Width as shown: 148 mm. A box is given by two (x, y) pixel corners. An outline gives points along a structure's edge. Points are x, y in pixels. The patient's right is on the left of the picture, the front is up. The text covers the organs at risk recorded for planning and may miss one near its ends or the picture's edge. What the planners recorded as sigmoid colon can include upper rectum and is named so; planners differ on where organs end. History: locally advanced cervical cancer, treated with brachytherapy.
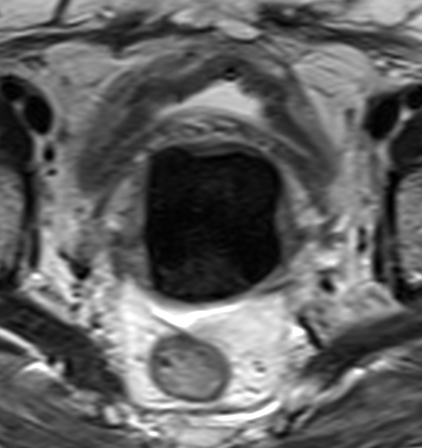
MRI of the female pelvis, axial T2-weighted image, cropped.
This slice includes the bladder and the rectum. The rectum is 2.7 x 2.5 cm in width and depth here.
The bladder is seen at box (79, 47)-(328, 199).
Rectum: box (150, 332)-(225, 402).